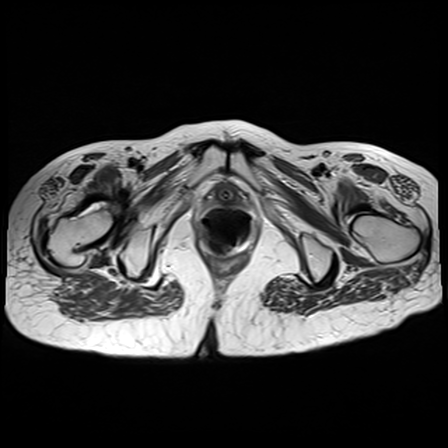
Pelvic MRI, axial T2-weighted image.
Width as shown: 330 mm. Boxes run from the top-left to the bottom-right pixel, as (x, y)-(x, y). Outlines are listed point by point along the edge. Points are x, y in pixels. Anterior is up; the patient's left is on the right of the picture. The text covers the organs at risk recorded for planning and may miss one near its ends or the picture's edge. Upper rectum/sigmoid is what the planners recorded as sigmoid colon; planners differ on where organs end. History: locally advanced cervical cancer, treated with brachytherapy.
Level: about 3 cm below the center of the femoral heads. The rectum is 3.1 x 1.6 cm in width and depth here.
The rectum lies at box (206, 252)-(247, 273).